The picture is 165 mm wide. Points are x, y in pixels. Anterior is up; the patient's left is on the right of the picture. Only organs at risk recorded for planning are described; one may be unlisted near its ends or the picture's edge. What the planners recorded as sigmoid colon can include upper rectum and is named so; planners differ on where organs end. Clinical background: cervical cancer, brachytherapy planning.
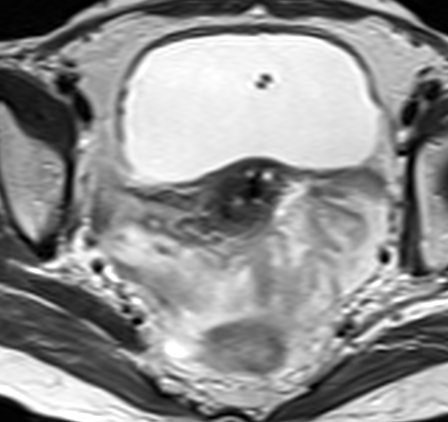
MRI of the female pelvis, T2-weighted axial section, cropped.
The upper rectum/sigmoid lies across the midline. The upper rectum/sigmoid comes within 4 mm of the urinary bladder.
[{"name": "urinary bladder", "at": "(205, 96)"}, {"name": "upper rectum/sigmoid", "at": "(317, 255)"}]